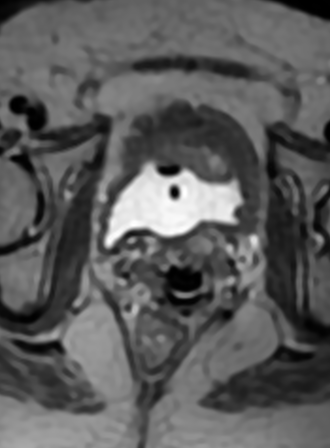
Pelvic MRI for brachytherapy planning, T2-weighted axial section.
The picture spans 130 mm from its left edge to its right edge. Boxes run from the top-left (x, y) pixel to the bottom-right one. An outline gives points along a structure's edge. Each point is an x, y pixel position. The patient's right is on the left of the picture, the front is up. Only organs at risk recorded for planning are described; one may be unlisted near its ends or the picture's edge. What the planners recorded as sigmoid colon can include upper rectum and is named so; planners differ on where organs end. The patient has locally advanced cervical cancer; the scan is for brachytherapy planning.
Organs at risk on this slice: the bladder and the rectum.
Bladder: outline 176,100 225,112 242,127 257,163 261,218 250,229 201,223 178,236 146,229 127,233 106,250 100,244 106,204 127,172 123,142 136,131 136,119 153,117.
The rectum lies at outline 146,312 150,314 155,312 163,316 178,325 182,331 180,342 165,355 159,367 155,369 148,367 142,355 140,318.